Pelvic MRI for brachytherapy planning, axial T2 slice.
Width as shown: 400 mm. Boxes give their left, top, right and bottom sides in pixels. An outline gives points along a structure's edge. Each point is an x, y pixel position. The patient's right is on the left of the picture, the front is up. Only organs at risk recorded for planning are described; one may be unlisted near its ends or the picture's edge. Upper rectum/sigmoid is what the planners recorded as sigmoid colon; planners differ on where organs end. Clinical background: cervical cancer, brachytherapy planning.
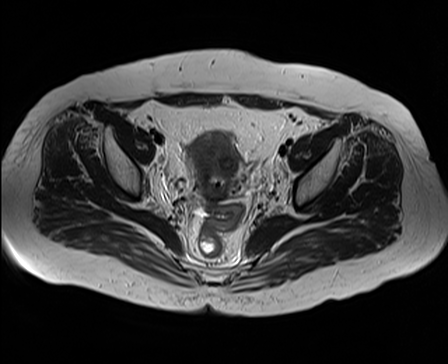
The slice passes about 4 cm cranial to the center of the femoral heads. The upper rectum/sigmoid colon lies across the midline.
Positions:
- Upper rectum/sigmoid colon: box left=199, top=204, right=244, bottom=258